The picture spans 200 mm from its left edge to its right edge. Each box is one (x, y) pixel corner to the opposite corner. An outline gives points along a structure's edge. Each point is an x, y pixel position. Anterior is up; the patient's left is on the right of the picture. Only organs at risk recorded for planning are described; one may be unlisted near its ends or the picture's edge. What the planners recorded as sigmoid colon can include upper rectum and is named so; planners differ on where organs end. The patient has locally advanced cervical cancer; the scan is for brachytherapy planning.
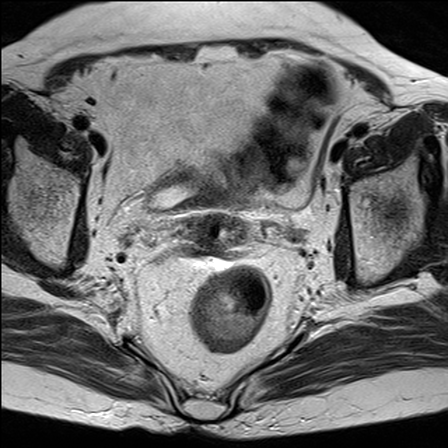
Brachytherapy planning MRI of the pelvis, axial T2-weighted image, full field of view.
This image is taken about 2 cm cranial to the center of the femoral heads. The rectum measures 3.7 x 4.1 cm (width x depth).
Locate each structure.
The bladder lies at box (147, 167) to (230, 213).
The rectum occupies box (190, 263) to (272, 353).